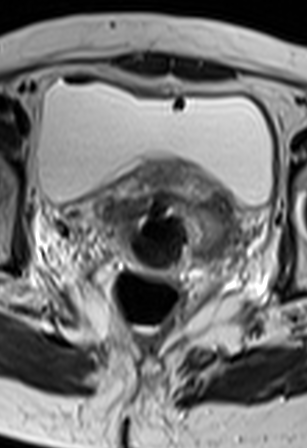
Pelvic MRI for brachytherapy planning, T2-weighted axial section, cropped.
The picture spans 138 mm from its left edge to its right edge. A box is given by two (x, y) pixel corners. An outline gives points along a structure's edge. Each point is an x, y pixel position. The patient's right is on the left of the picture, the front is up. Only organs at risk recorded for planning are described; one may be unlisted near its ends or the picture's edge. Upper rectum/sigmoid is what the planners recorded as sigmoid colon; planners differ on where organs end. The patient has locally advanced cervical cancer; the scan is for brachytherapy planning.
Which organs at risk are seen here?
This slice includes the bladder and the rectum.
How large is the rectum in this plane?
The rectum measures 3.1 x 3.6 cm (width x depth).
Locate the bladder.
Box (33, 75)-(280, 207).
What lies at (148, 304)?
Rectum.
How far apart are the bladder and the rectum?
A gap of 35 mm separates the bladder from the rectum on this image.